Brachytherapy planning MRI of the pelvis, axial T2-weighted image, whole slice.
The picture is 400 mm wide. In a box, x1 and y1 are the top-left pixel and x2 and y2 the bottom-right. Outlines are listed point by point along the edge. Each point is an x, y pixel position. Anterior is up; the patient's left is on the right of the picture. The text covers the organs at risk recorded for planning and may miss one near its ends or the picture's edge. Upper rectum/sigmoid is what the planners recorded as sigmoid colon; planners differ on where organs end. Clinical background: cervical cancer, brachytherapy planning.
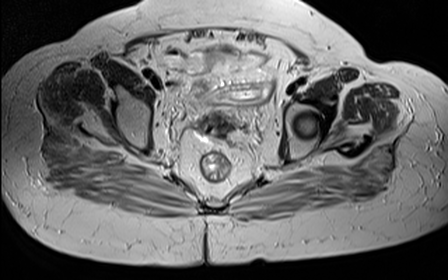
This image is taken about 1.5 cm above the center of the femoral heads. Organs at risk on this slice: the urinary bladder, the rectum and the left femoral head. The urinary bladder measures 14 x 14 mm (width x depth). The rectum measures 26 x 29 mm (width x depth).
On this image:
- Urinary bladder: outline 198,80 202,80 205,81 206,84 205,90 199,94 193,93 192,90 192,86 193,83
- Rectum: outline 210,151 224,156 230,164 226,177 219,182 206,179 202,172 202,158 205,154
- Left femoral head: outline 305,114 311,115 317,121 317,125 310,135 301,135 297,130 297,119